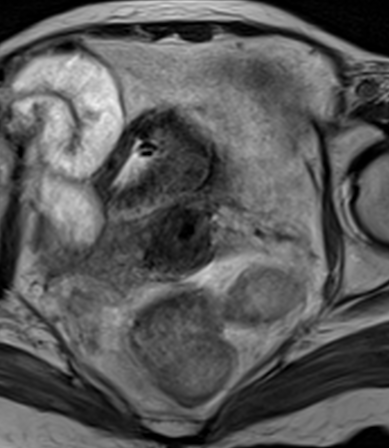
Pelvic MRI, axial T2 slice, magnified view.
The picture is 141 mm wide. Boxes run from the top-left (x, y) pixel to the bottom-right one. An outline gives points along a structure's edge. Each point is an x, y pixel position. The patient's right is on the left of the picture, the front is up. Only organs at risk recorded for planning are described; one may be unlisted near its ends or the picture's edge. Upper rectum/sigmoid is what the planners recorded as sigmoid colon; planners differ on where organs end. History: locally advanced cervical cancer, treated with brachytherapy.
This slice includes the bladder and the upper rectum/sigmoid. The bladder is 47 x 39 mm in width and depth on this image. The upper rectum/sigmoid is seen across the midline.
[{"name": "bladder", "at": "box (92, 108) to (220, 216)"}, {"name": "upper rectum/sigmoid", "at": "box (129, 264) to (301, 398)"}]